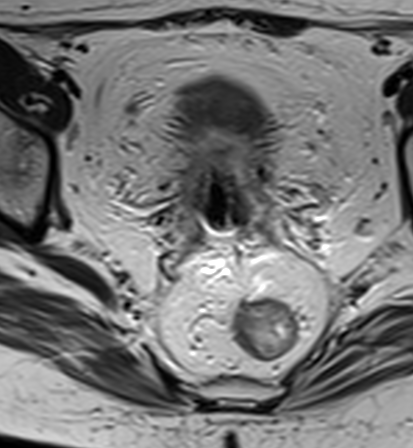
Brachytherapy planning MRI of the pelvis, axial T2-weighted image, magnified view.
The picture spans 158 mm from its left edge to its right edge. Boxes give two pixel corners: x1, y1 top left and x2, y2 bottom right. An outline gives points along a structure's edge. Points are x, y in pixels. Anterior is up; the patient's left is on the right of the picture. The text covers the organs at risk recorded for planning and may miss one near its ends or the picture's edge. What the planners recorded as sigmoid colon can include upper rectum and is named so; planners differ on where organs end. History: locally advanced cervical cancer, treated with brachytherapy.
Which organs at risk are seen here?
Organs at risk on this image: the bladder and the rectum.
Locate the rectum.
Box x1=233 y1=300 x2=294 y2=357.
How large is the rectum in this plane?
The rectum measures 2.3 x 2.2 cm (width x depth).
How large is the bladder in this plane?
The bladder is 1.2 x 1.2 cm in width and depth on this image.
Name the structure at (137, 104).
Bladder.